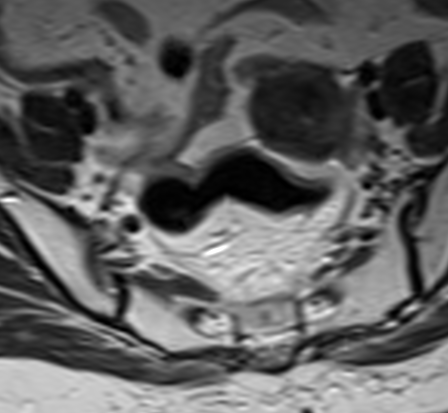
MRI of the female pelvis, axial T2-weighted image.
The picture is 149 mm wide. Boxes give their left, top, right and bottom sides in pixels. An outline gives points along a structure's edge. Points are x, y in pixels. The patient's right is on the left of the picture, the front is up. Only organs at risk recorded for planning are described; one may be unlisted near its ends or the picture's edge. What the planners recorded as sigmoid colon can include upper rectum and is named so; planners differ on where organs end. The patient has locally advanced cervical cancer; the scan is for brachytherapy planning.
The upper rectum/sigmoid colon lies across the midline.
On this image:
- Upper rectum/sigmoid colon: outline (240, 144) (256, 144) (305, 178) (327, 181) (327, 200) (302, 212) (225, 206) (181, 231) (153, 231) (138, 221) (135, 190) (150, 169) (190, 169) (215, 150)